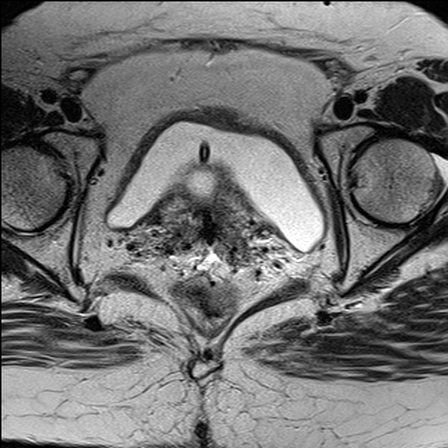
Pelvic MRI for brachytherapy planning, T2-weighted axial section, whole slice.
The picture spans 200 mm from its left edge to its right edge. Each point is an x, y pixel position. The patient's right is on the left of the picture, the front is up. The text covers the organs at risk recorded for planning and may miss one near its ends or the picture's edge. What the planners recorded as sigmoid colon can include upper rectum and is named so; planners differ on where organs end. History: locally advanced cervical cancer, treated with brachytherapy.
Level: near the widest part of the femoral heads. The rectum measures 28 x 26 mm (width x depth). In this plane the right femoral head is 37 mm across and the left 41 mm.
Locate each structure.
Bladder: (202, 150).
Rectum: (207, 301).
The right femoral head lies at (31, 189).
The left femoral head lies at (394, 182).